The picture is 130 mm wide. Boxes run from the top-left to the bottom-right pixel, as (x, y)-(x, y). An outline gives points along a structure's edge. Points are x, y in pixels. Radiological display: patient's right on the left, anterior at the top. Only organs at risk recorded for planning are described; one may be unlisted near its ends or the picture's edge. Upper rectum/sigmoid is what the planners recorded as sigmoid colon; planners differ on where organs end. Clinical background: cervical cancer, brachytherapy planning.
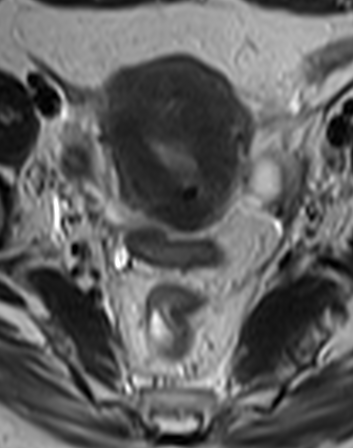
Pelvic MRI for brachytherapy planning, axial T2 slice, magnified view.
This slice cuts the upper rectum/sigmoid colon in two places.
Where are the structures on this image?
The upper rectum/sigmoid colon (part 1) occupies box (122, 228)-(217, 268).
The upper rectum/sigmoid colon (part 2) is seen at box (146, 286)-(203, 359).